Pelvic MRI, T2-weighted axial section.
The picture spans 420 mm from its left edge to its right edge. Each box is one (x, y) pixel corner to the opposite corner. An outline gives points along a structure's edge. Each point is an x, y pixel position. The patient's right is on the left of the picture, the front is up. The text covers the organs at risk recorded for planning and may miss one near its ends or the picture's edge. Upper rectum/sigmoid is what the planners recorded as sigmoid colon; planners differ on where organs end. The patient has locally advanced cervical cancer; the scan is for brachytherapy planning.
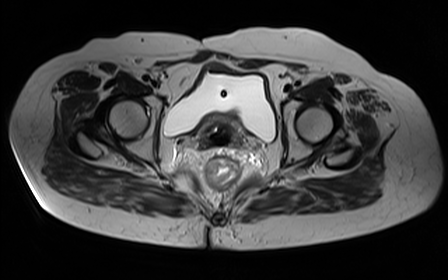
This image is taken near the widest part of the femoral heads. Organs at risk on this slice: the urinary bladder, the rectum and both femoral heads. The urinary bladder is 10.8 x 7.7 cm in width and depth on this image. The urinary bladder and the rectum lie 30 mm apart at their closest. On this section the femoral heads are 3.8 cm (right) and 3.6 cm (left) across.
The urinary bladder lies at box (164, 60) to (278, 142).
Rectum: box (204, 155) to (240, 189).
The right femoral head lies at box (109, 99) to (146, 138).
Left femoral head: box (295, 108) to (331, 142).